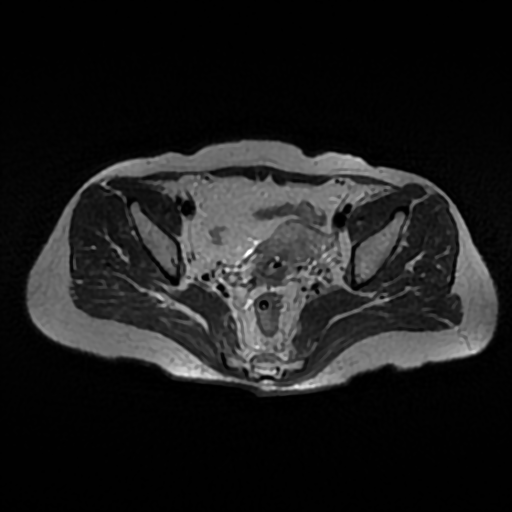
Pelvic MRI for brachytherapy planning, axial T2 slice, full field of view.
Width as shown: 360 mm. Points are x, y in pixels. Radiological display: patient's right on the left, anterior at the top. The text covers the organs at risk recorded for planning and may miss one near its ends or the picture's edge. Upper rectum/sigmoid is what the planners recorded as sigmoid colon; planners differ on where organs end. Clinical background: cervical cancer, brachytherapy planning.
The slice passes about 3.5 cm above the center of the femoral heads. The rectum is 2.0 x 3.0 cm in width and depth here.
The rectum lies at (267, 307).